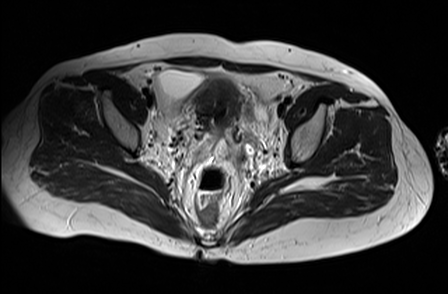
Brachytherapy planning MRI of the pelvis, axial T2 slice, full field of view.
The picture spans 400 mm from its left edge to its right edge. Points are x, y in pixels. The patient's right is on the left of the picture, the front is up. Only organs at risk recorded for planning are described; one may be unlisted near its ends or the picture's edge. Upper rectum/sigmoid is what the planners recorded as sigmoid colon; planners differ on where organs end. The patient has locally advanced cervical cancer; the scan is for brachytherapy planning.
The slice passes about 3 cm above the center of the femoral heads. Organs at risk on this slice: the bladder and the upper rectum/sigmoid colon. The upper rectum/sigmoid colon is seen across the midline. The bladder appears as two separate parts on this slice.
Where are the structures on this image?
Bladder (part 1): (175, 83).
The bladder (part 2) lies at (259, 111).
The upper rectum/sigmoid colon is seen at (209, 189).